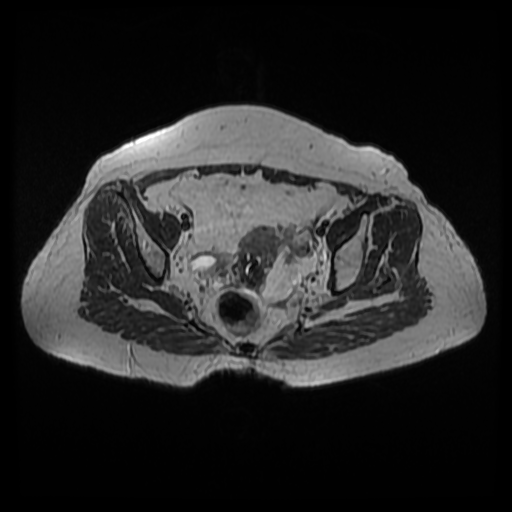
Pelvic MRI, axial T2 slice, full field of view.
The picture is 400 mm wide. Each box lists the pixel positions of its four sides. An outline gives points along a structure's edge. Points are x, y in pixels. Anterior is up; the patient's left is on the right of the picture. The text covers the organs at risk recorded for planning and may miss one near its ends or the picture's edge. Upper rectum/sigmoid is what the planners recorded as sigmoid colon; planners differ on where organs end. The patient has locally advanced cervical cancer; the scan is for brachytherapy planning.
This image is taken about 3 cm above the center of the femoral heads. Organs at risk on this slice: the urinary bladder and the rectum. The rectum measures 34 x 39 mm (width x depth).
Positions:
- Urinary bladder: outline (201, 251) (208, 251) (216, 254) (218, 257) (217, 264) (210, 270) (192, 272) (189, 269) (189, 259) (193, 254)
- Rectum: outline (229, 288) (241, 289) (255, 297) (259, 303) (259, 318) (255, 330) (247, 337) (232, 335) (225, 328) (217, 314) (217, 299) (223, 291)